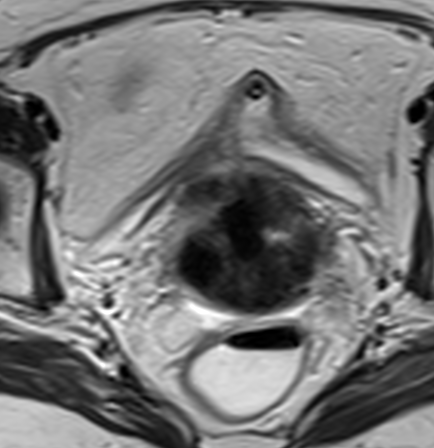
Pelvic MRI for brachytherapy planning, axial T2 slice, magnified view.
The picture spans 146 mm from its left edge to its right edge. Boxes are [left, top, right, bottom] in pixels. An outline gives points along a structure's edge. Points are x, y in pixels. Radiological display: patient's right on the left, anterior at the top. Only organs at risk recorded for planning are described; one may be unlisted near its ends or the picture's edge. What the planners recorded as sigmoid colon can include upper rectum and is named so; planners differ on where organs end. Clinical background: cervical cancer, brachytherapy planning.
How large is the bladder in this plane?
The bladder is 90 x 56 mm in width and depth on this image.
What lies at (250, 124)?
Bladder.
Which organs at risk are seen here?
This slice includes the bladder and the rectum.
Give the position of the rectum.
Outline 228,321 293,321 308,333 302,373 250,422 216,419 185,385 191,351.
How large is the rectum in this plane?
The rectum is 42 x 35 mm in width and depth here.